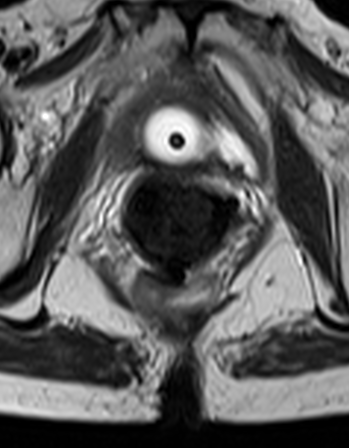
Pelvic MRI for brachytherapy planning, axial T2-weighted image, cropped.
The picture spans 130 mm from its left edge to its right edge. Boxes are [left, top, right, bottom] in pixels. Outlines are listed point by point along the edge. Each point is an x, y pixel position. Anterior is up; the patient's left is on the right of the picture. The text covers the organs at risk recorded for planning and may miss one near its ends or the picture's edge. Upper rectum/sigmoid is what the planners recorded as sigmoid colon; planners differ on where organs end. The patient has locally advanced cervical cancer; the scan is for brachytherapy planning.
The urinary bladder measures 6.0 x 4.6 cm (width x depth). The rectum is 3.4 x 2.0 cm in width and depth here.
The urinary bladder is seen at box [106, 56, 266, 178].
The rectum occupies box [132, 273, 222, 325].